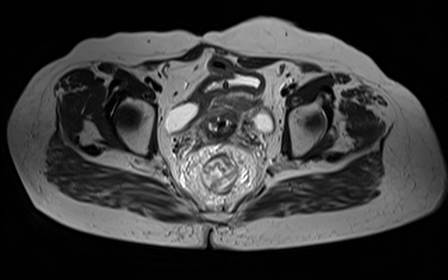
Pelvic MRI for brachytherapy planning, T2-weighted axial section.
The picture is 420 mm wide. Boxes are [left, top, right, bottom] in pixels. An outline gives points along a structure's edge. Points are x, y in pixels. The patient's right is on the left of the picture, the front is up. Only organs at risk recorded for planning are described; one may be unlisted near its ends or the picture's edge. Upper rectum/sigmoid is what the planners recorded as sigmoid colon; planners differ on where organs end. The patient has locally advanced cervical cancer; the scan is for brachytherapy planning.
Level: about 1.5 cm cranial to the center of the femoral heads. Organs at risk on this slice: the urinary bladder and the rectum. The rectum measures 3.4 x 3.9 cm (width x depth). The urinary bladder and the rectum lie 37 mm apart at their closest.
The urinary bladder lies at outline 213,55 226,59 238,69 258,73 263,79 262,93 259,95 254,95 249,91 233,91 213,97 202,107 196,116 184,129 174,135 170,135 164,129 164,119 167,114 185,100 206,79 209,74 207,60.
Rectum: box [202, 151, 237, 192].